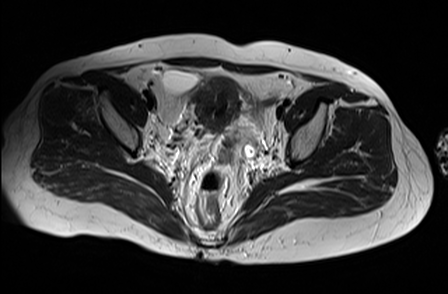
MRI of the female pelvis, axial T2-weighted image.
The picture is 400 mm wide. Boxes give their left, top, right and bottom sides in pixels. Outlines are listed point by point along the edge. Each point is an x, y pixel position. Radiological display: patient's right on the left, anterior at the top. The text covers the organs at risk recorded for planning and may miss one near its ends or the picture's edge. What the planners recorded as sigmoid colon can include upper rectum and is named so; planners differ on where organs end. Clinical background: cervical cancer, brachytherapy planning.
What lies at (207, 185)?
Upper rectum/sigmoid colon.
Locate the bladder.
Box left=164, top=69, right=201, bottom=93.
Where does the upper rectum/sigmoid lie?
The upper rectum/sigmoid colon is seen across the midline.
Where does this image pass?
Level: about 3.5 cm above the center of the femoral heads.
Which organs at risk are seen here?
Organs at risk on this slice: the bladder and the upper rectum/sigmoid colon.